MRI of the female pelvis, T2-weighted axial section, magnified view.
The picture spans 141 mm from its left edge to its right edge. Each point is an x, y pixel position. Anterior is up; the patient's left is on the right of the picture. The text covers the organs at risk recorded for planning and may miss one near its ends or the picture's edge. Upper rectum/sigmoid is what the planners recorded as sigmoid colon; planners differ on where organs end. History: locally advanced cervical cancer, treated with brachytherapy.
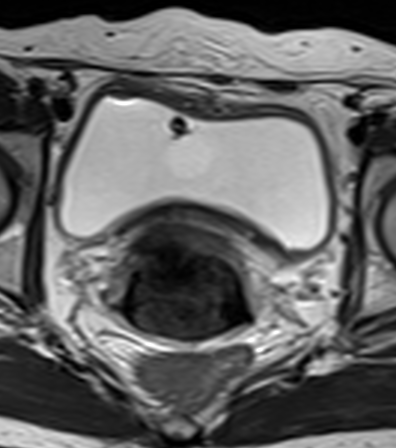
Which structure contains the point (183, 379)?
Rectum.
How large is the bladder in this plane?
The urinary bladder measures 98 x 62 mm (width x depth).
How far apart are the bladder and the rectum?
A gap of 37 mm separates the urinary bladder from the rectum on this image.
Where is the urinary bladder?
(141, 144).
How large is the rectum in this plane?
The rectum is 41 x 26 mm in width and depth here.